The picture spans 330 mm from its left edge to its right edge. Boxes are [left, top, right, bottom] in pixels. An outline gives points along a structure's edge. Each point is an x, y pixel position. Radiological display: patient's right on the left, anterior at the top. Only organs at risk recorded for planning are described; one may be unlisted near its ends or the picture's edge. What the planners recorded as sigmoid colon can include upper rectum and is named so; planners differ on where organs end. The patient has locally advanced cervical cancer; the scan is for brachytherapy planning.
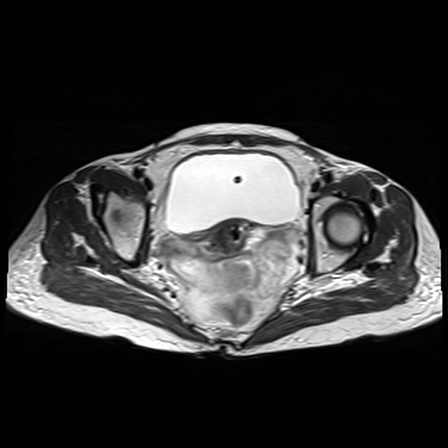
Pelvic MRI for brachytherapy planning, T2-weighted axial section, full field of view.
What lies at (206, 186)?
Bladder.
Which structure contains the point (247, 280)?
Upper rectum/sigmoid colon.
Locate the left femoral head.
Outline 335,206 347,206 354,209 360,216 363,221 363,234 357,242 335,244 328,238 328,213.
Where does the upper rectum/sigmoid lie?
The upper rectum/sigmoid colon is seen across the midline.
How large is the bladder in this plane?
The bladder is 101 x 63 mm in width and depth on this image.
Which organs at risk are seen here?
Organs at risk on this image: the bladder, the upper rectum/sigmoid colon and the left femoral head.